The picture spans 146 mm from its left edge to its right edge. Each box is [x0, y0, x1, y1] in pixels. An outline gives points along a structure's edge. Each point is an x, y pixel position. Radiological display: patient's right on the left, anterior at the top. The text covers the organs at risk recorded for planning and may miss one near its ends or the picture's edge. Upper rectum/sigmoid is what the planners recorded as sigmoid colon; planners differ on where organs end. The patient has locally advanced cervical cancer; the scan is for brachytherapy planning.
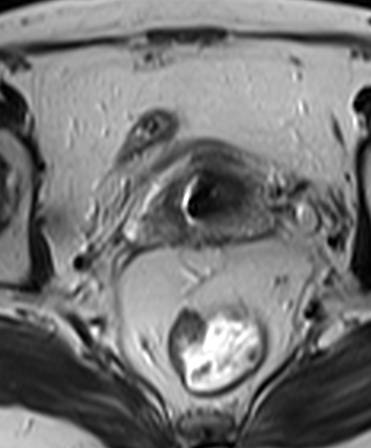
MRI of the female pelvis, T2-weighted axial section, cropped.
Organs at risk on this image: the bladder and the rectum. The rectum measures 3.9 x 3.6 cm (width x depth). The bladder and the rectum lie 61 mm apart at their closest.
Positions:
- Bladder: box [115, 108, 177, 164]
- Rectum: box [169, 302, 266, 394]